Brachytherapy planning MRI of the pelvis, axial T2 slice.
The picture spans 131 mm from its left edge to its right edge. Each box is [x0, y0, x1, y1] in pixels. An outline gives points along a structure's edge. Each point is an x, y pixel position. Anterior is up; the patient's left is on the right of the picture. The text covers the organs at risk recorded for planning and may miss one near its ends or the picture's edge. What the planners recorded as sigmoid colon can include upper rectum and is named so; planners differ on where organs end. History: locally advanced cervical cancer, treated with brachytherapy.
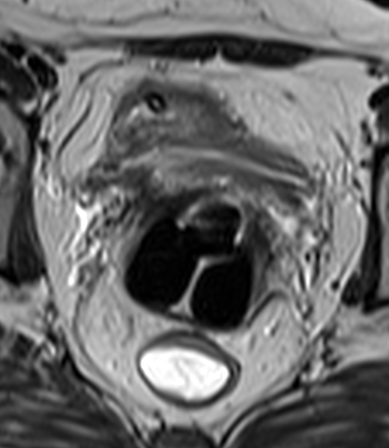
Organs at risk on this slice: the bladder and the rectum. The bladder measures 7.4 x 3.6 cm (width x depth). The rectum measures 3.4 x 2.4 cm (width x depth). A gap of 53 mm separates the bladder from the rectum on this image.
The bladder is seen at box [86, 82, 305, 188].
The rectum is seen at box [138, 333, 236, 405].